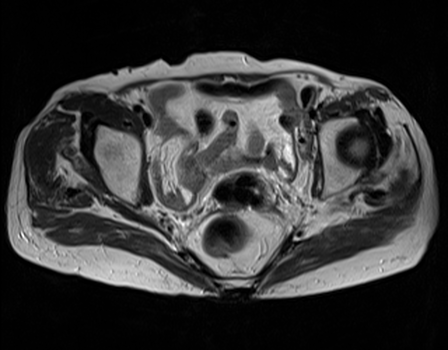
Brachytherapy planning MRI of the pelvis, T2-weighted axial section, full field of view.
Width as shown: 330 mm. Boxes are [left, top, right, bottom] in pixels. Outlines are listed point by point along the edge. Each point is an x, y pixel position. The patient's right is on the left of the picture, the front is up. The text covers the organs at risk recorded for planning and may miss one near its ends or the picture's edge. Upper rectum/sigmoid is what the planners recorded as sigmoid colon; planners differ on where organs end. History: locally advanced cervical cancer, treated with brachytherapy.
Level: about 2 cm cranial to the center of the femoral heads. Organs at risk on this image: the bladder, the rectum and the left femoral head. The bladder is 12 x 15 mm in width and depth on this image. The rectum measures 35 x 35 mm (width x depth).
The bladder lies at outline 228,111 234,111 237,114 238,130 223,129 223,115.
The rectum occupies outline 228,213 237,214 245,221 249,238 235,256 219,259 206,254 203,234 213,220.
The left femoral head is seen at outline 357,136 366,142 366,153 359,158 352,158 347,154 347,149 349,144.